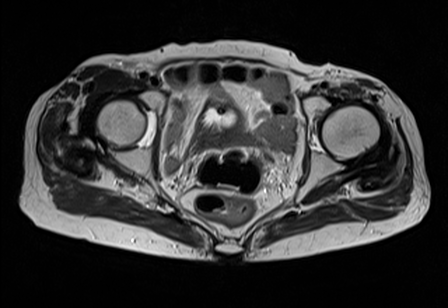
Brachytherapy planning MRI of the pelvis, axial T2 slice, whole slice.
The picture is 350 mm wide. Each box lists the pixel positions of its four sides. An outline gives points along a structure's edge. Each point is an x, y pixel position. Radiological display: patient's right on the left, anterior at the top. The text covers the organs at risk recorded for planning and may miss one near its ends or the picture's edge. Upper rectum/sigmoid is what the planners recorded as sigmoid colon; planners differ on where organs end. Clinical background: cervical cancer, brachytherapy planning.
Level: near the widest part of the femoral heads. The urinary bladder measures 3.2 x 2.8 cm (width x depth). The urinary bladder and the rectum lie 47 mm apart at their closest.
The urinary bladder is seen at outline (209, 98) (217, 100) (237, 109) (235, 125) (226, 133) (200, 133) (198, 130) (199, 114).
The rectum is seen at outline (205, 193) (226, 195) (235, 199) (254, 199) (256, 202) (256, 206) (251, 216) (241, 226) (227, 227) (216, 220) (203, 219) (196, 213) (196, 198).
Right femoral head: outline (116, 100) (130, 101) (144, 115) (144, 126) (139, 136) (123, 144) (102, 139) (98, 130) (100, 111).
The left femoral head lies at outline (346, 105) (357, 105) (370, 111) (380, 129) (378, 139) (352, 157) (333, 156) (324, 144) (321, 135) (322, 121).